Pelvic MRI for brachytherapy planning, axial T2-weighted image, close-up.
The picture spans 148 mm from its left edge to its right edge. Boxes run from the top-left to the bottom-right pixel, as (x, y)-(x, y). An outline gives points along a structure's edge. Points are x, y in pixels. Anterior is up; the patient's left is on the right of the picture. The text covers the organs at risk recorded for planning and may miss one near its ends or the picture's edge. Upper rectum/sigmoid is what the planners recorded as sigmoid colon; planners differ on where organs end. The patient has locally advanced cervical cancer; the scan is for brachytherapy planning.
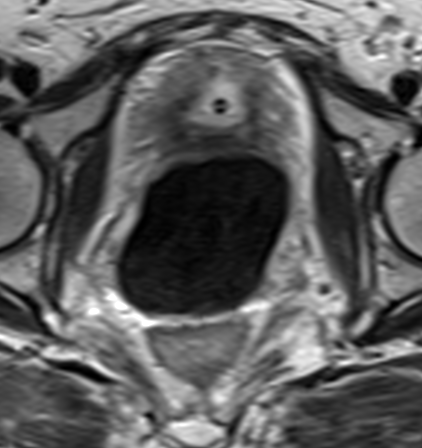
Organs at risk on this image: the bladder and the rectum. The bladder measures 5.9 x 3.8 cm (width x depth). A gap of 60 mm separates the bladder from the rectum on this image.
The bladder lies at box (123, 47)-(290, 155).
Rectum: box (141, 317)-(249, 387).